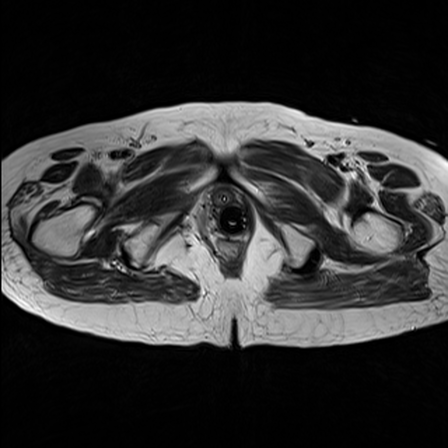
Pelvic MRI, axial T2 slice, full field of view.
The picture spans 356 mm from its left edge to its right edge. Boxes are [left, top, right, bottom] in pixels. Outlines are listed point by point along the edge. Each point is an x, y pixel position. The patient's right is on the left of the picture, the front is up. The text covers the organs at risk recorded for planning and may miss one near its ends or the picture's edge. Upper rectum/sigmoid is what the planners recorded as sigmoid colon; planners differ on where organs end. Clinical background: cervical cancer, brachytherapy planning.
Level: about 4.5 cm caudal to the center of the femoral heads. Organs at risk on this slice: the rectum. The rectum is 23 x 18 mm in width and depth here.
[{"name": "rectum", "at": "outline 219,238 228,241 241,241 244,244 244,248 235,259 230,259 220,251 216,244"}]